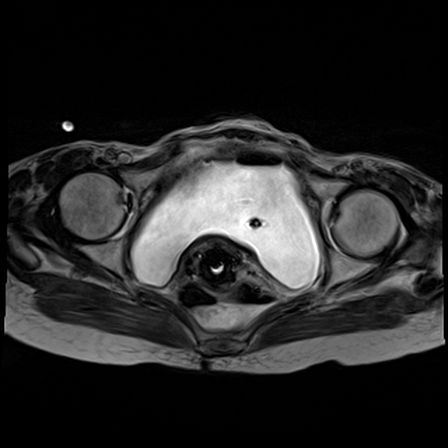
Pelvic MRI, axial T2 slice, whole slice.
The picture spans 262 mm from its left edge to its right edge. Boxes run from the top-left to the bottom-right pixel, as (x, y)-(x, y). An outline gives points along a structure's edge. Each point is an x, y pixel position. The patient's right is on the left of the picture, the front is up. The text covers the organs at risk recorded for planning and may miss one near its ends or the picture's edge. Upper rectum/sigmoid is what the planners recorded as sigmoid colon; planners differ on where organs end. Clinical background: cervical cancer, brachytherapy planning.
Level: about 0.5 cm cranial to the center of the femoral heads. Organs at risk on this image: the bladder, the rectum and both femoral heads. The rectum is 60 x 30 mm in width and depth here.
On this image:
- Bladder: outline (247, 149) (275, 153) (294, 171) (304, 209) (321, 237) (321, 261) (310, 280) (303, 287) (279, 282) (244, 244) (213, 233) (184, 252) (163, 286) (137, 282) (128, 266) (128, 251) (157, 192) (200, 160) (223, 158)
- Rectum: outline (186, 282) (217, 294) (230, 294) (245, 283) (252, 283) (275, 294) (279, 305) (237, 332) (210, 331) (178, 298) (178, 290)
- Right femoral head: outline (87, 172) (108, 174) (125, 192) (125, 219) (101, 238) (76, 235) (63, 219) (63, 189) (77, 175)
- Left femoral head: outline (359, 189) (384, 195) (395, 206) (395, 226) (391, 234) (367, 252) (347, 249) (335, 234) (335, 223) (342, 213) (342, 200)